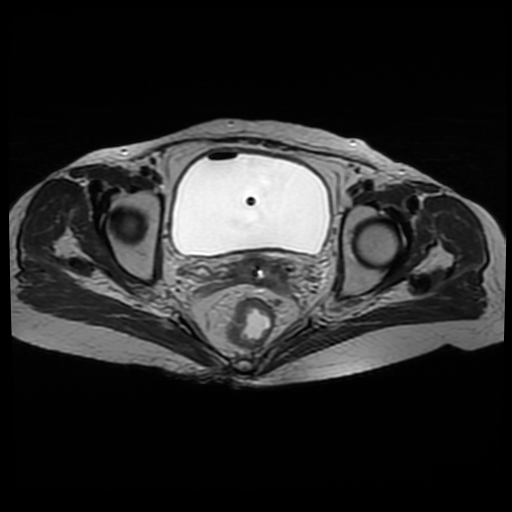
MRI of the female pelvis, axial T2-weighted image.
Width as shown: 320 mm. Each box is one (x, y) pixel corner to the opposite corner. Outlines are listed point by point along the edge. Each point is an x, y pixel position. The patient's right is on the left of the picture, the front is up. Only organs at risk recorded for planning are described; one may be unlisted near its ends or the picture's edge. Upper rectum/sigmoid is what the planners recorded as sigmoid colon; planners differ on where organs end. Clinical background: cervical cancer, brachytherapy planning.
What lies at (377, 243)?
Left femoral head.
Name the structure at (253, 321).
Rectum.
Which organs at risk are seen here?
Organs at risk on this slice: the bladder, the rectum and both femoral heads.
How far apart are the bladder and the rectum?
A gap of 30 mm separates the bladder from the rectum on this image.
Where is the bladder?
Outline 213,147 243,147 289,157 311,167 325,183 330,197 329,233 319,252 309,255 283,248 264,248 202,255 176,250 171,237 175,187 187,166.
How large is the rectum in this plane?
The rectum is 3.0 x 3.2 cm in width and depth here.